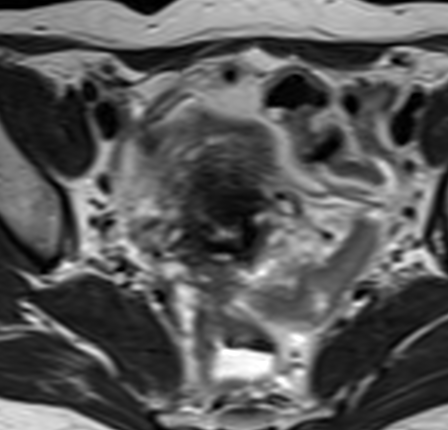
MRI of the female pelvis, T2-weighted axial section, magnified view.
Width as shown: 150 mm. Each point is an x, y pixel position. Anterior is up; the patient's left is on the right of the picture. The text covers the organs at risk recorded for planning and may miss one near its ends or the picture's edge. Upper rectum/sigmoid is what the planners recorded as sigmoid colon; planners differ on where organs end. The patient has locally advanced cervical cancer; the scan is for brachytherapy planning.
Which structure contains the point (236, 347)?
Upper rectum/sigmoid colon.
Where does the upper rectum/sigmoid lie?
The upper rectum/sigmoid colon lies across the midline.
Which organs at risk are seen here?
This slice includes the urinary bladder and the upper rectum/sigmoid colon.
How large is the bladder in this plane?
The urinary bladder is 5 x 7 mm in width and depth on this image.
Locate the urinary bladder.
(230, 72).